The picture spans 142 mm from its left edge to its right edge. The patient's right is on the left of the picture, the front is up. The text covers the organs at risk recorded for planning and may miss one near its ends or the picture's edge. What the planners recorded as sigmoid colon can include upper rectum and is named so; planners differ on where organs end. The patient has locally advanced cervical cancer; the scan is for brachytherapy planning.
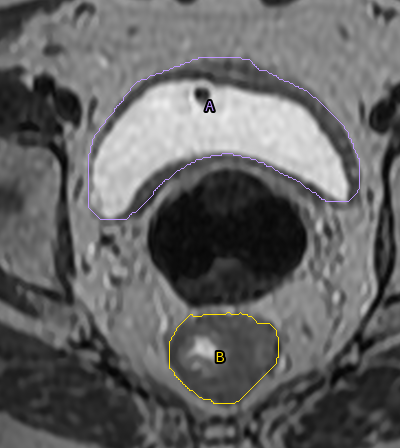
Pelvic MRI, T2-weighted axial section, with some structures outlined and lettered.
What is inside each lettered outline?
A: urinary bladder
B: rectum